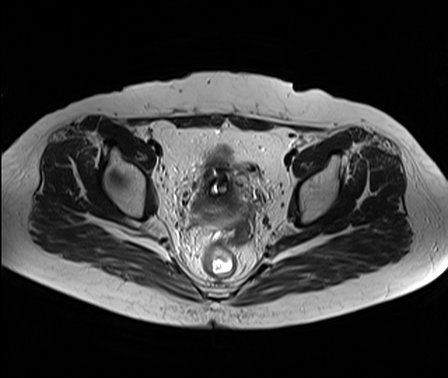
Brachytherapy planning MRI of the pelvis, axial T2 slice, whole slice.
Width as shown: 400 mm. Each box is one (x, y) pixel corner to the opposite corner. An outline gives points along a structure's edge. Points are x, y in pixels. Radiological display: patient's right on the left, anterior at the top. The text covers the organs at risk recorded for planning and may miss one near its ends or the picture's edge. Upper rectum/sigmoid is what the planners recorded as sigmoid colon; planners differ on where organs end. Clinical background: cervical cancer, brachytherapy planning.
This image is taken about 3 cm above the center of the femoral heads. The urinary bladder measures 2.0 x 1.4 cm (width x depth). The upper rectum/sigmoid colon lies across the midline.
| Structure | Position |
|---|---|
| urinary bladder | outline 242,163 254,163 258,167 259,174 256,177 254,177 247,172 241,174 238,170 |
| upper rectum/sigmoid colon | outline 240,220 244,220 251,226 251,233 241,244 230,249 237,258 235,269 230,276 223,279 209,276 203,269 205,249 210,242 216,240 223,241 230,240 235,233 231,231 228,227 |